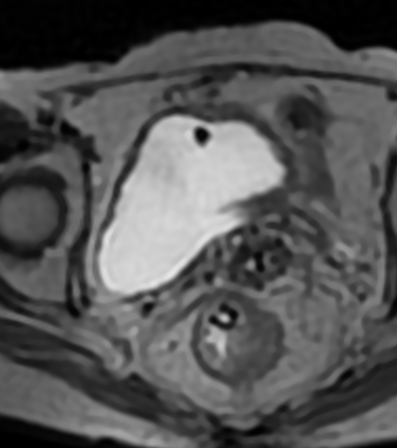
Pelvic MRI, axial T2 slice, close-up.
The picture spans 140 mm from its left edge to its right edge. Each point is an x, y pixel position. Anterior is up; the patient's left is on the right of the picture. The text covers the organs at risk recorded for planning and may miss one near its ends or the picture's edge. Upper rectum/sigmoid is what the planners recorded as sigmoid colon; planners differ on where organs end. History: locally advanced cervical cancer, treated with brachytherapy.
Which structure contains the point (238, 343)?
Rectum.
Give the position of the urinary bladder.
(196, 173).
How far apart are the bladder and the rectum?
A gap of 13 mm separates the urinary bladder from the rectum on this image.
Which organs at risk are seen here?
This slice includes the urinary bladder and the rectum.
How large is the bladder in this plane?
The urinary bladder measures 84 x 68 mm (width x depth).